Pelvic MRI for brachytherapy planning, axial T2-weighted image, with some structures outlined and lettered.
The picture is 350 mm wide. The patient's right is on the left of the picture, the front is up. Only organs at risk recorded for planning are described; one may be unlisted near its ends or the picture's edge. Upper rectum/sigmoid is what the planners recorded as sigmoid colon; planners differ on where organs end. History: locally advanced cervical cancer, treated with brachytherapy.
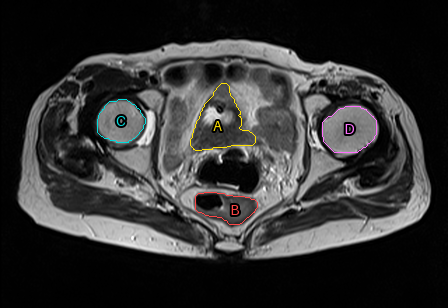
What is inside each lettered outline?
A: urinary bladder
B: rectum
C: right femoral head
D: left femoral head
Level: near the center of the femoral heads. The urinary bladder measures 5.1 x 5.4 cm (width x depth).